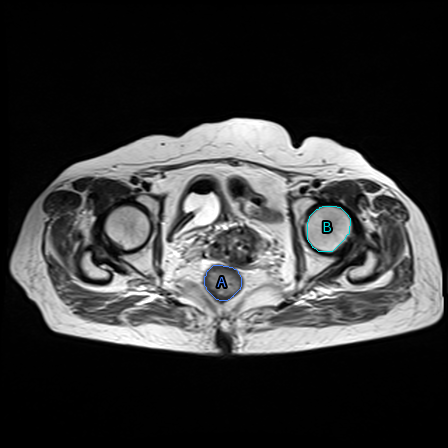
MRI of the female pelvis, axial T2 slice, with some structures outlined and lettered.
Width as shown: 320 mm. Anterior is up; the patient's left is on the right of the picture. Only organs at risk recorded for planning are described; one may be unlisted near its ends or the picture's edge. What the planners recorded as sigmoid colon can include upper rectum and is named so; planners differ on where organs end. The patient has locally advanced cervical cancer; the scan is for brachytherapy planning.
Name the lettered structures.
A: rectum
B: left femoral head
This image is taken near the widest part of the femoral heads. The urinary bladder is 46 x 48 mm in width and depth on this image. The rectum is 27 x 26 mm in width and depth here. The urinary bladder and the rectum lie 28 mm apart at their closest.